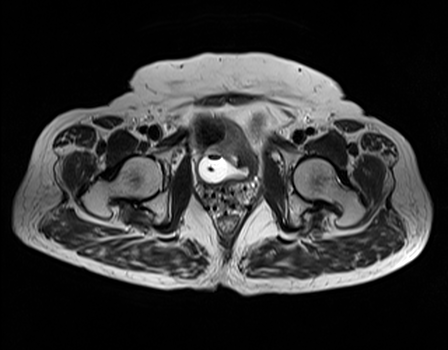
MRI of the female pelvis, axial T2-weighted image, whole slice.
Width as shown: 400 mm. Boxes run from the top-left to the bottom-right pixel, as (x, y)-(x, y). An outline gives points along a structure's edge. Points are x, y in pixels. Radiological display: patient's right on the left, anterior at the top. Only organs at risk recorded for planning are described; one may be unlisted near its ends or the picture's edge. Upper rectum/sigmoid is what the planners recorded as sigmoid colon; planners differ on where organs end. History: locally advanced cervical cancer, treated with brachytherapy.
Level: about 1 cm caudal to the center of the femoral heads. The urinary bladder measures 6.4 x 6.6 cm (width x depth). A gap of 28 mm separates the urinary bladder from the rectum on this image.
The urinary bladder occupies box (188, 112)-(258, 185).
The rectum is seen at box (218, 214)-(240, 233).